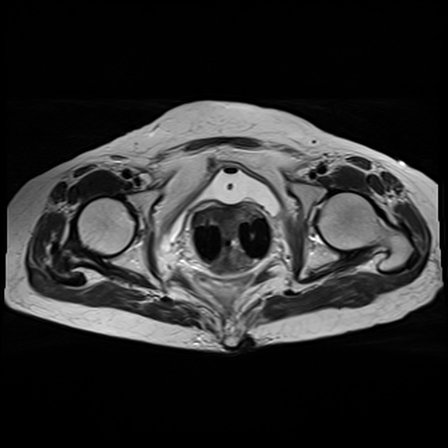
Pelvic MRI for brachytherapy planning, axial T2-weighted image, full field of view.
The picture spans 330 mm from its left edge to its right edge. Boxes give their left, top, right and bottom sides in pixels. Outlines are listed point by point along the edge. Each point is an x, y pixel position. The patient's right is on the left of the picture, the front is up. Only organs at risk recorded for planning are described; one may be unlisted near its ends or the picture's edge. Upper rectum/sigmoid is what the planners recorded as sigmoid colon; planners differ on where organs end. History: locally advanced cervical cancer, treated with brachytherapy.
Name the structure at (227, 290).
Rectum.
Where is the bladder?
Outline (210, 157) (240, 161) (261, 175) (276, 191) (283, 203) (283, 213) (273, 217) (249, 200) (233, 205) (217, 199) (207, 200) (188, 214) (174, 248) (164, 252) (160, 248) (163, 228) (171, 214) (195, 193) (207, 174).
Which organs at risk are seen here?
This slice includes the bladder, the rectum and the right femoral head.
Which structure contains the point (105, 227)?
Right femoral head.
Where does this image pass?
The slice passes near the widest part of the femoral heads.
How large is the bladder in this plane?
The bladder is 92 x 71 mm in width and depth on this image.